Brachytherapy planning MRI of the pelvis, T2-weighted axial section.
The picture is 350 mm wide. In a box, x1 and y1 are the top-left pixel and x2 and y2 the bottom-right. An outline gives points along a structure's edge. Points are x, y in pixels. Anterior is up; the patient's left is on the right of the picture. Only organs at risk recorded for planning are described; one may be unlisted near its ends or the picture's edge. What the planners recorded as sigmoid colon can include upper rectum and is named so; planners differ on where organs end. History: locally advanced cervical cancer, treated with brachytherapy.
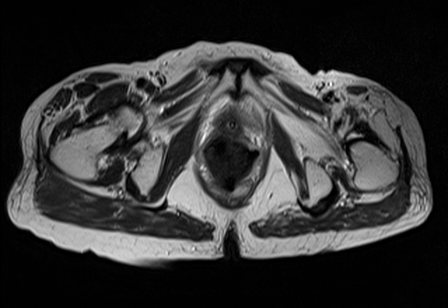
Level: about 2.5 cm caudal to the center of the femoral heads. Organs at risk on this slice: the rectum. The rectum is 3.2 x 1.9 cm in width and depth here.
[{"name": "rectum", "at": "box x1=213 y1=181 x2=252 y2=203"}]